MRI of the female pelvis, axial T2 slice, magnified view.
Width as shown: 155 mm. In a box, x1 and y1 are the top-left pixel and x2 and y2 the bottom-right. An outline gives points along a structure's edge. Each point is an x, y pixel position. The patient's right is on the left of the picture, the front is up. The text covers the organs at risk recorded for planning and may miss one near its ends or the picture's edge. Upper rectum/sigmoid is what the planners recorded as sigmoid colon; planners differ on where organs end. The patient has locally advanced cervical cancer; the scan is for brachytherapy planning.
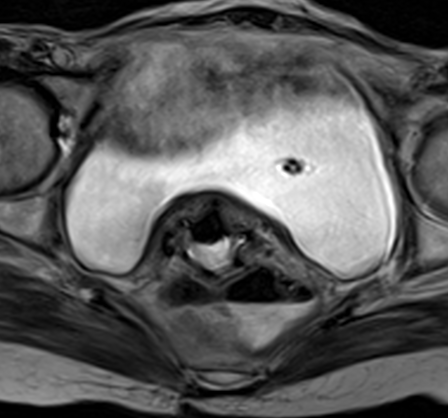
Organs at risk on this slice: the bladder and the rectum. The bladder is 114 x 60 mm in width and depth on this image. The rectum measures 52 x 27 mm (width x depth). The bladder and the rectum lie 8 mm apart at their closest.
The bladder lies at outline 304,102 353,102 386,159 396,233 372,266 332,273 263,209 223,192 195,192 159,209 140,256 121,273 93,273 76,256 69,240 72,192 79,166 98,140 114,138 124,147 199,143.
The rectum occupies outline 251,268 292,275 313,294 313,306 266,344 207,341 183,320 164,292 164,282 171,275 216,282 244,275.